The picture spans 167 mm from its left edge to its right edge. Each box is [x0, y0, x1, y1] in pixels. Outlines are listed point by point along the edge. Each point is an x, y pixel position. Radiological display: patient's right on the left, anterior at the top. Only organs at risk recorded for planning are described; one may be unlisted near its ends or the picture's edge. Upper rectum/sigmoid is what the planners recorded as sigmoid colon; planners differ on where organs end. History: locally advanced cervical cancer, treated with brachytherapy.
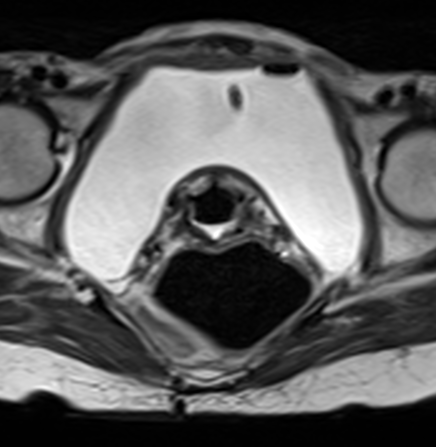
Pelvic MRI for brachytherapy planning, axial T2-weighted image.
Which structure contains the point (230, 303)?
Rectum.
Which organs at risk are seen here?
Organs at risk on this image: the bladder and the rectum.
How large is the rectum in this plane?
The rectum measures 62 x 46 mm (width x depth).
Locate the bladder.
Box [53, 58, 365, 284].
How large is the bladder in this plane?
The bladder is 120 x 87 mm in width and depth on this image.